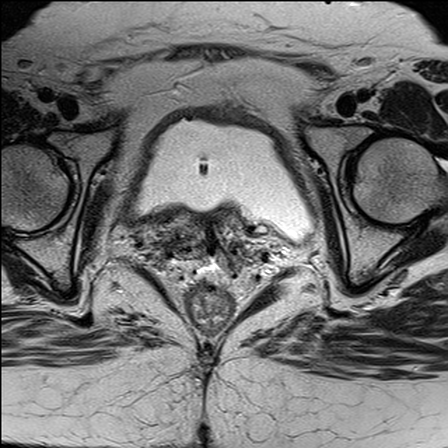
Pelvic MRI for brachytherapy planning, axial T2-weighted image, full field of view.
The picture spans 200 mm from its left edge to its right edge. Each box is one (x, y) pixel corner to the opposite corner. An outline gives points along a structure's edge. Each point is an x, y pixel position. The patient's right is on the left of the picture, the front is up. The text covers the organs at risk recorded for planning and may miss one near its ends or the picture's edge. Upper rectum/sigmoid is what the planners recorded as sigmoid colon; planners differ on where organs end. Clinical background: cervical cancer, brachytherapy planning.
This image is taken about 0.5 cm below the center of the femoral heads. The urinary bladder measures 86 x 62 mm (width x depth). The urinary bladder and the rectum lie 31 mm apart at their closest.
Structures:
- Urinary bladder: box (125, 104) to (315, 241)
- Rectum: box (183, 281) to (231, 332)